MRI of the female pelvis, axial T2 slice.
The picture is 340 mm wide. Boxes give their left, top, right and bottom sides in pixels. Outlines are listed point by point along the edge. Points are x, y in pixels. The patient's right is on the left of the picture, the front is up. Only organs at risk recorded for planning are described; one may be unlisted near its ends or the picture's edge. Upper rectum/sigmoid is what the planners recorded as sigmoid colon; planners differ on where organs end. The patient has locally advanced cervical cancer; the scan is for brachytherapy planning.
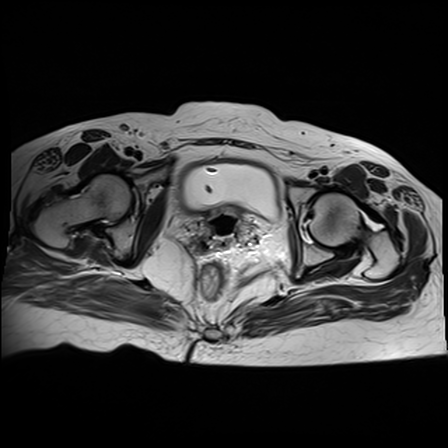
Level: about 1.5 cm below the center of the femoral heads. Organs at risk on this slice: the bladder, the rectum and the left femoral head. The rectum measures 17 x 29 mm (width x depth).
Bladder: box left=179, top=158, right=280, bottom=222.
The rectum is seen at box left=200, top=263, right=222, bottom=300.
Left femoral head: box left=309, top=195, right=359, bottom=245.